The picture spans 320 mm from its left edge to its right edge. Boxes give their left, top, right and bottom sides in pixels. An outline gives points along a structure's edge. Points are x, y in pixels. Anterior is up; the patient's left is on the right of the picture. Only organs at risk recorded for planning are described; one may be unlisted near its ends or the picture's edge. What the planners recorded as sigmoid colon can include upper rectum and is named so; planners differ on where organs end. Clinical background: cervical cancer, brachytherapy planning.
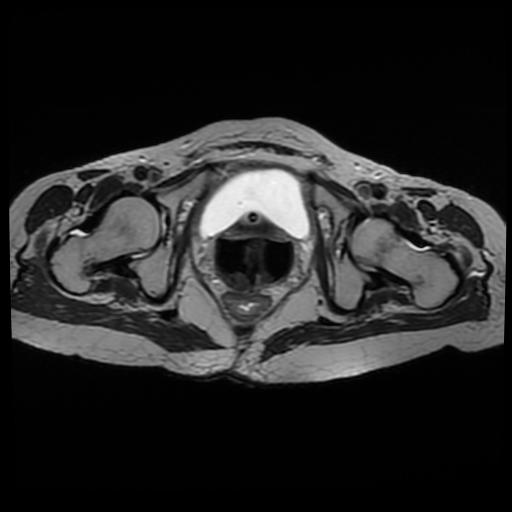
Pelvic MRI, axial T2 slice.
This image is taken about 1.5 cm below the center of the femoral heads. This slice includes the urinary bladder and the rectum. The urinary bladder measures 71 x 48 mm (width x depth). The urinary bladder and the rectum lie 33 mm apart at their closest.
On this image:
- Urinary bladder: outline (275, 166) (283, 167) (301, 186) (310, 226) (306, 238) (292, 236) (267, 221) (258, 226) (240, 222) (208, 241) (198, 239) (200, 211) (218, 183) (243, 169)
- Rectum: outline (226, 291) (231, 292) (233, 295) (267, 297) (270, 299) (271, 304) (258, 316) (250, 320) (241, 320) (236, 318) (225, 307) (223, 294)